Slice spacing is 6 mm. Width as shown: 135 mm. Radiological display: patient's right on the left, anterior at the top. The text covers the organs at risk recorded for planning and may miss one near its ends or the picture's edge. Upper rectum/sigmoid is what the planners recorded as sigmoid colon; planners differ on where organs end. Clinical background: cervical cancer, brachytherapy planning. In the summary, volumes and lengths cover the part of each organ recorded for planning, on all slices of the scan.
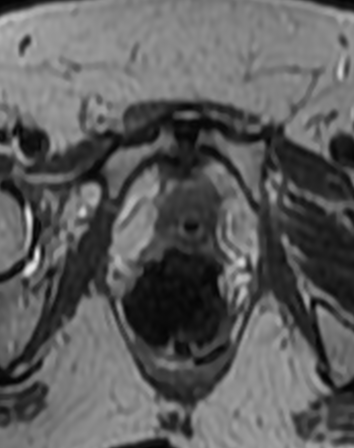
Brachytherapy planning MRI of the pelvis: 14 axial T2 slices, caudal to cranial.
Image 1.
Organs at risk on this slice: the bladder. The bladder measures 2.7 x 1.9 cm (width x depth).
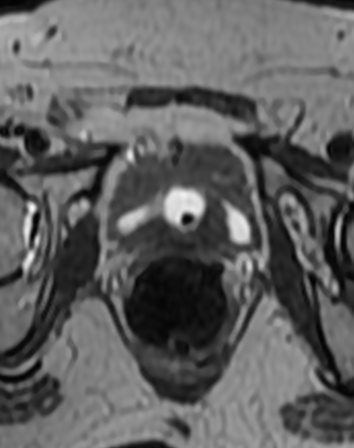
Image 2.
Organs at risk on this image: the bladder.
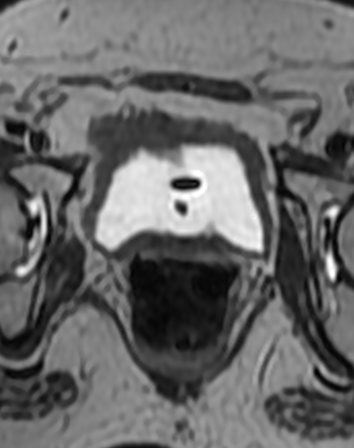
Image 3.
Organs at risk on this image: the bladder.
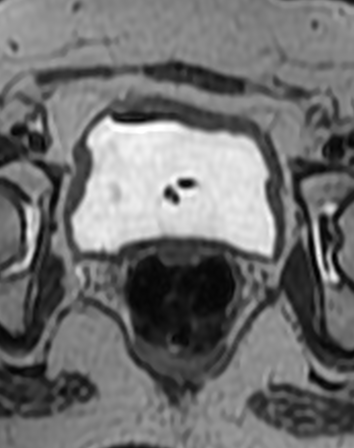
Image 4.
Organs at risk on this image: the bladder. The bladder measures 8.4 x 6.2 cm (width x depth).
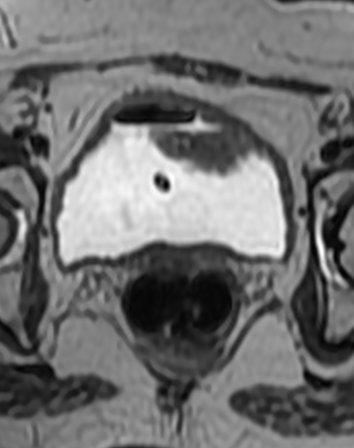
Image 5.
Organs at risk on this slice: the bladder. The bladder measures 9.3 x 6.8 cm (width x depth).
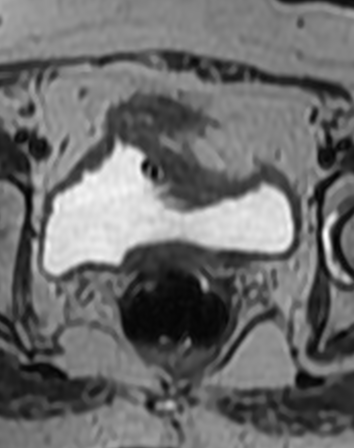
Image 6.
This slice includes the bladder and the rectum. The bladder is 10.3 x 7.0 cm in width and depth on this image. The rectum is 2.4 x 0.9 cm in width and depth here. The bladder and the rectum lie 33 mm apart at their closest.
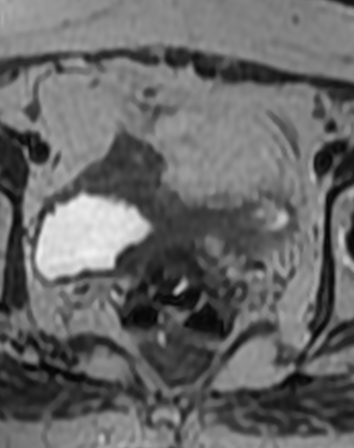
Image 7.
Organs at risk on this image: the bladder and the rectum. The bladder measures 10.1 x 5.8 cm (width x depth). The rectum measures 2.7 x 1.7 cm (width x depth).
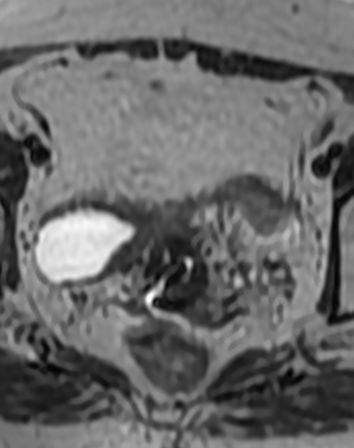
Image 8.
Organs at risk on this image: the bladder and the rectum. The bladder is 9.9 x 4.1 cm in width and depth on this image.
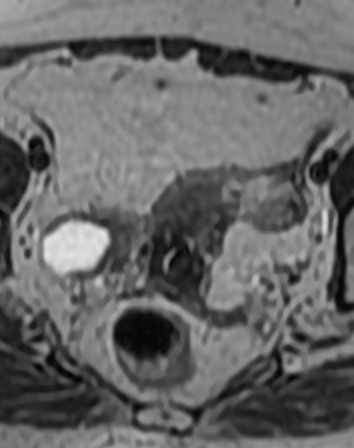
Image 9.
Organs at risk on this image: the bladder and the rectum. The bladder measures 3.7 x 2.3 cm (width x depth).
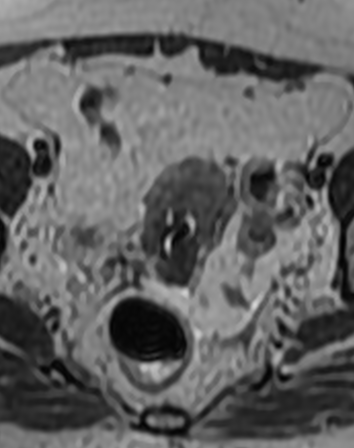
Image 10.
Organs at risk on this slice: the bladder and the rectum. The bladder is 1.0 x 0.9 cm in width and depth on this image. The rectum is 3.8 x 3.8 cm in width and depth here.
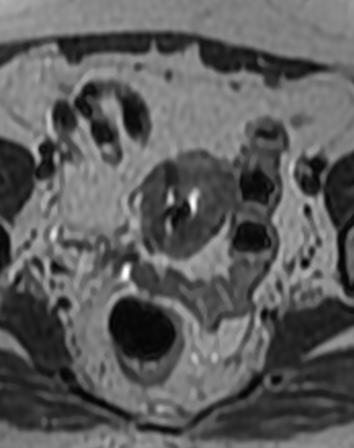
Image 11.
Organs at risk on this slice: the upper rectum/sigmoid. The upper rectum/sigmoid is seen across the midline.
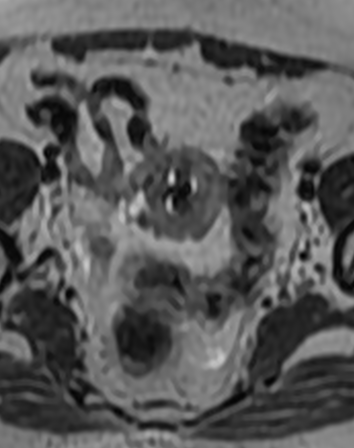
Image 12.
Organs at risk on this slice: the upper rectum/sigmoid. The upper rectum/sigmoid lies across the midline.
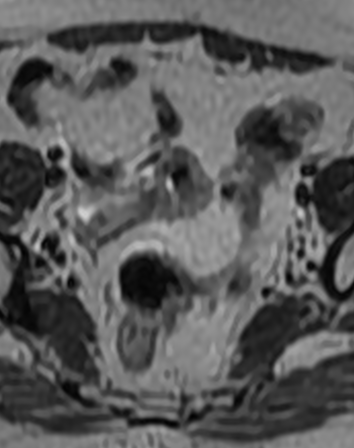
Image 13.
Organs at risk on this slice: the upper rectum/sigmoid.
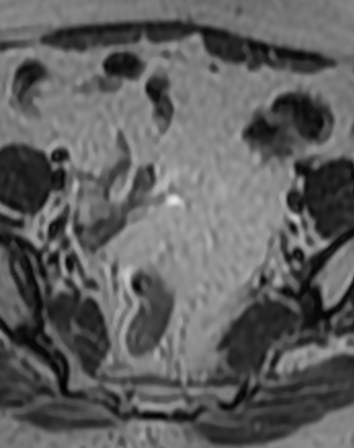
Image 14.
This slice includes the upper rectum/sigmoid. The upper rectum/sigmoid lies to the patient's right of the midline.
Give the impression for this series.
The bladder takes up about 143 mL and is 5.5 cm tall as recorded. Rectum, recorded part: about 20 mL over 3.8 cm. The recorded part of the upper rectum/sigmoid is 2.2 cm tall, about 38 mL. The rectum is deepest on image 10 (38 mm front to back).